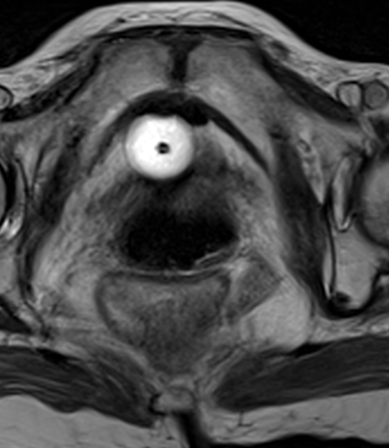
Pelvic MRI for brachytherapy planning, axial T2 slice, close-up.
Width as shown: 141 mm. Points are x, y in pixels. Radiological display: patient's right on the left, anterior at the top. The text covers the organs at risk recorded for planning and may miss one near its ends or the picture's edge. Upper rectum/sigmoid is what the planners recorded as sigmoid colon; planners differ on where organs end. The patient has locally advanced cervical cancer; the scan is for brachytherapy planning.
Organs at risk on this image: the bladder and the rectum. The rectum is 4.5 x 2.6 cm in width and depth here. The bladder and the rectum lie 23 mm apart at their closest.
The bladder is seen at (156, 138).
The rectum lies at (152, 312).